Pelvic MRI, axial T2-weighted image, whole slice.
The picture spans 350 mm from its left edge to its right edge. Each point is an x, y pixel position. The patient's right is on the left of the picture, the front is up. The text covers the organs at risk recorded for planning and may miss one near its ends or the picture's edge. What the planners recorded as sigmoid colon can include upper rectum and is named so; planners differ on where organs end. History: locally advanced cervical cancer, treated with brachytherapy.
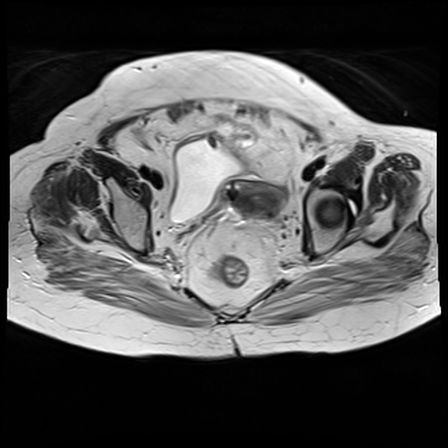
This image is taken about 1.5 cm above the center of the femoral heads. The urinary bladder is 61 x 71 mm in width and depth on this image. The rectum is 21 x 24 mm in width and depth here. A gap of 39 mm separates the urinary bladder from the rectum on this image.
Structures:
- Urinary bladder: (198, 170)
- Rectum: (234, 273)
- Left femoral head: (331, 213)